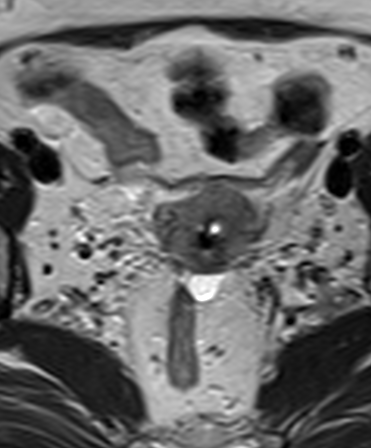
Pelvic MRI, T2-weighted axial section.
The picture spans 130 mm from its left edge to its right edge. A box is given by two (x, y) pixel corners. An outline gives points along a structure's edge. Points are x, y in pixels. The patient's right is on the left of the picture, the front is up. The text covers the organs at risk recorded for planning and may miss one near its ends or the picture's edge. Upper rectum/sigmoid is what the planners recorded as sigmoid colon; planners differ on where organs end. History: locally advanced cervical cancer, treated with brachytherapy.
The upper rectum/sigmoid lies to the patient's right of the midline.
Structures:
- Upper rectum/sigmoid: box (169, 284)-(196, 386)